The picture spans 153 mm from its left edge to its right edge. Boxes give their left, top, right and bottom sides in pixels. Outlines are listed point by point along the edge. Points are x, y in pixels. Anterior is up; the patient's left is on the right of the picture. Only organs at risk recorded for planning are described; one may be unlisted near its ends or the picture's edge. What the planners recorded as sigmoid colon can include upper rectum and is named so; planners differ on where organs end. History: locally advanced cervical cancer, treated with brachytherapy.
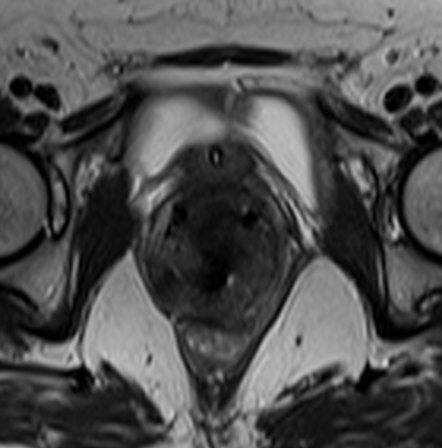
MRI of the female pelvis, axial T2 slice.
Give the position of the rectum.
Box left=180, top=316, right=255, bottom=362.
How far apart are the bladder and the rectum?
The urinary bladder and the rectum lie 46 mm apart at their closest.
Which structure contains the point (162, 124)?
Urinary bladder.
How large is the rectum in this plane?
The rectum measures 26 x 16 mm (width x depth).
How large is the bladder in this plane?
The urinary bladder is 67 x 39 mm in width and depth on this image.